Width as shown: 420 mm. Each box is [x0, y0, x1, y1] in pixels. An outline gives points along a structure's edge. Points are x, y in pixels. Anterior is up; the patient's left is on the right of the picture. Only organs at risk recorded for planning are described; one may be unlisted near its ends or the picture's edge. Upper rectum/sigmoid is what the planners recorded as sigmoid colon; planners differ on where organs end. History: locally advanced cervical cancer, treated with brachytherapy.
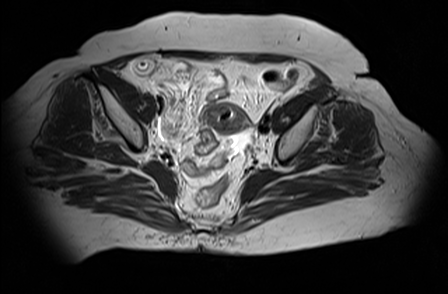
MRI of the female pelvis, axial T2-weighted image, full field of view.
The slice passes about 4.5 cm cranial to the center of the femoral heads. The upper rectum/sigmoid colon appears as three separate parts on this slice.
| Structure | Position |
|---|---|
| upper rectum/sigmoid colon (part 1) | outline 221,153 224,153 228,160 223,165 203,175 191,175 181,165 181,163 185,158 189,158 198,164 209,164 |
| upper rectum/sigmoid colon (part 2) | outline 223,175 226,175 228,178 226,189 213,205 210,206 200,206 195,200 196,192 203,186 212,185 |
| upper rectum/sigmoid colon (part 3) | outline 206,130 209,130 214,136 216,143 203,154 199,154 196,151 196,147 |